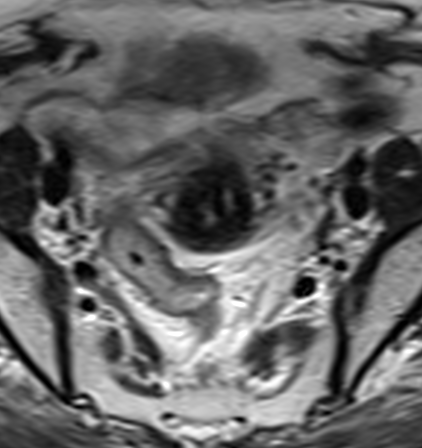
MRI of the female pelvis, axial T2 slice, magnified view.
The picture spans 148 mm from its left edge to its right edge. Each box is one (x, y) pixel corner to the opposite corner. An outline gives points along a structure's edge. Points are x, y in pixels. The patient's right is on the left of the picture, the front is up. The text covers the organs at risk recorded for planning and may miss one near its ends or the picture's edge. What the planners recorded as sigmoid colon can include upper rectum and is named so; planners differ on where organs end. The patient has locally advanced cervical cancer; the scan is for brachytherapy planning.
This slice includes the bladder and the upper rectum/sigmoid. The bladder is 51 x 27 mm in width and depth on this image. The upper rectum/sigmoid lies to the patient's right of the midline.
The bladder occupies outline 142,33 163,33 174,42 207,36 236,45 257,57 260,77 251,89 218,104 192,107 130,98 118,86 118,69 127,48.
The upper rectum/sigmoid occupies outline 118,215 145,227 180,268 207,274 215,280 218,286 215,324 201,327 183,318 160,304 148,289 130,280 110,260 107,227.